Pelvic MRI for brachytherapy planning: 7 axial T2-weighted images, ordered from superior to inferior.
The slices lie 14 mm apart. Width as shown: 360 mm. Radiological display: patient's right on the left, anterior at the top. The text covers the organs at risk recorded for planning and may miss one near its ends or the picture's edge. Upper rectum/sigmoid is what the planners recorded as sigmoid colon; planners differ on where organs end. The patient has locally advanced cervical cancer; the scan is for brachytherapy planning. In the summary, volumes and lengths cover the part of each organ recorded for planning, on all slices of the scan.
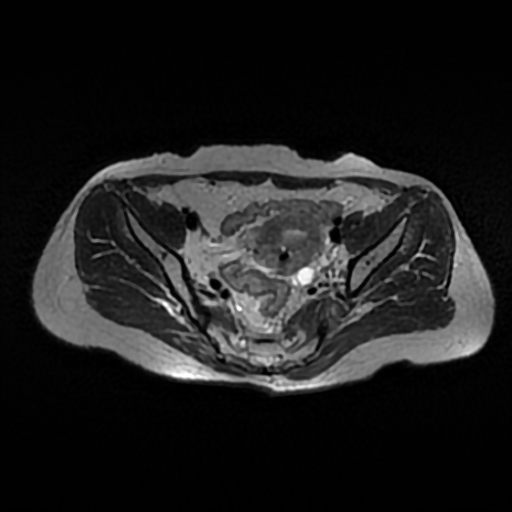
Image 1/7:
The slice passes about 5 cm cranial to the center of the femoral heads. Organs at risk on this image: the upper rectum/sigmoid. The upper rectum/sigmoid lies across the midline.
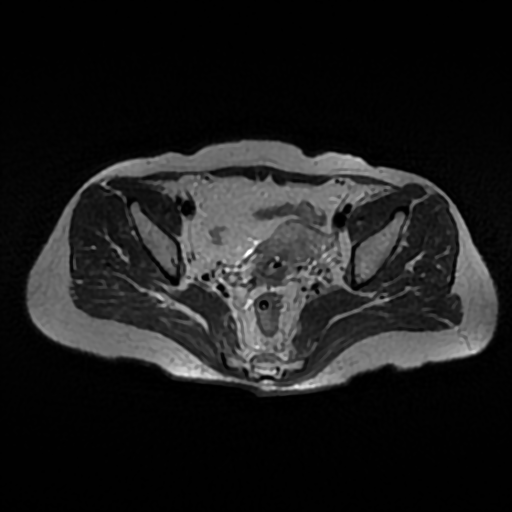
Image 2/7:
Level: about 3.5 cm above the center of the femoral heads. This slice includes the rectum.
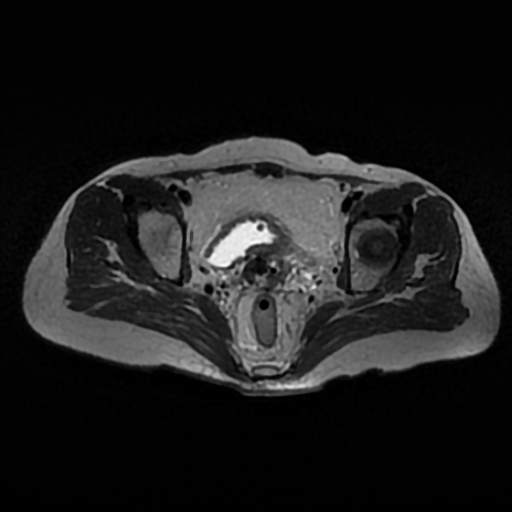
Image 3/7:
This image is taken about 2.5 cm cranial to the center of the femoral heads. Organs at risk on this image: the bladder, the rectum and the left femoral head. The rectum measures 1.7 x 3.7 cm (width x depth).
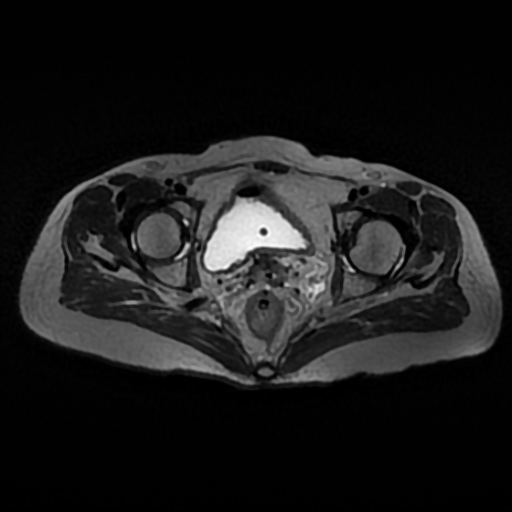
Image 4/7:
The slice passes about 1 cm above the center of the femoral heads. This slice includes the bladder, the rectum and both femoral heads.
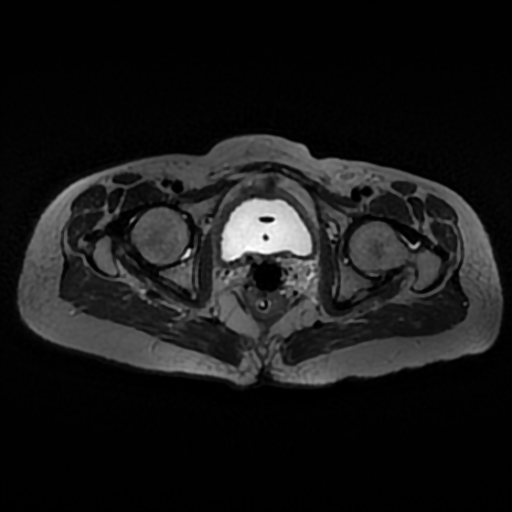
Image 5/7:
The slice passes about 0.5 cm below the center of the femoral heads. Organs at risk on this image: the bladder, the rectum and the right femoral head.
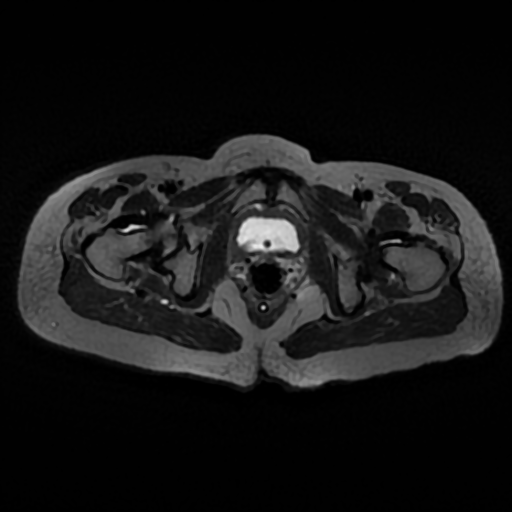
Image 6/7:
The slice passes about 2 cm caudal to the center of the femoral heads. This slice includes the bladder and the rectum.
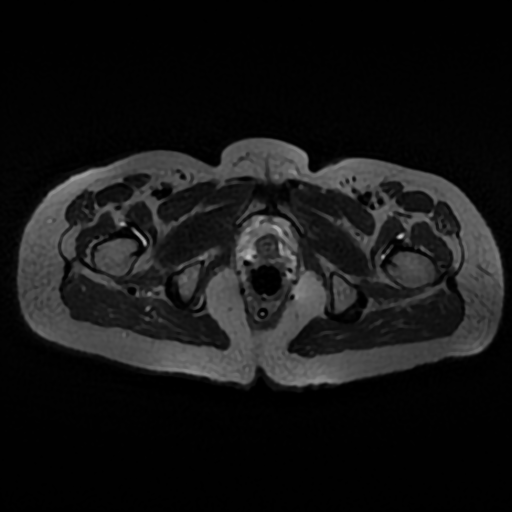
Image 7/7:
The slice passes about 3.5 cm caudal to the center of the femoral heads. Organs at risk on this slice: the rectum.
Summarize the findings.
- Bladder, as recorded: about 121 mL, 6.3 cm tall.
- Rectum, recorded part: about 37 mL over 8.4 cm.
- Upper rectum/sigmoid, recorded part: about 17 mL over 2.1 cm in height.
- The rectum is deepest on image 3 (37 mm front to back).
- The femoral heads are widest near image 4.